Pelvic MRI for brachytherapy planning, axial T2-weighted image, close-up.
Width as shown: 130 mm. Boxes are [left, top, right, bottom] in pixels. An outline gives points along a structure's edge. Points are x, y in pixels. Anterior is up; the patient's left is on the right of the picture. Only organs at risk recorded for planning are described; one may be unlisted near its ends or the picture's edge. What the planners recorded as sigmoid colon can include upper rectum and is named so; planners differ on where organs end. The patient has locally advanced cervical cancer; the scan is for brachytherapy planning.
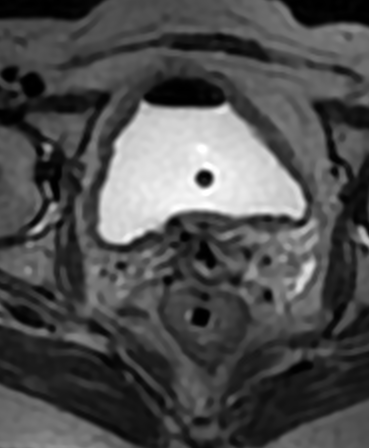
Organs at risk on this image: the urinary bladder and the rectum. The urinary bladder measures 7.9 x 6.7 cm (width x depth). The rectum measures 3.2 x 3.0 cm (width x depth). A gap of 22 mm separates the urinary bladder from the rectum on this image.
[{"name": "urinary bladder", "at": "box [88, 60, 313, 249]"}, {"name": "rectum", "at": "box [160, 286, 249, 369]"}]